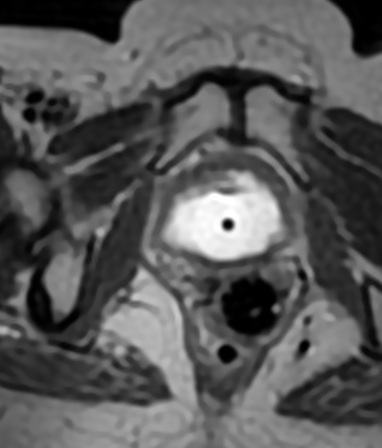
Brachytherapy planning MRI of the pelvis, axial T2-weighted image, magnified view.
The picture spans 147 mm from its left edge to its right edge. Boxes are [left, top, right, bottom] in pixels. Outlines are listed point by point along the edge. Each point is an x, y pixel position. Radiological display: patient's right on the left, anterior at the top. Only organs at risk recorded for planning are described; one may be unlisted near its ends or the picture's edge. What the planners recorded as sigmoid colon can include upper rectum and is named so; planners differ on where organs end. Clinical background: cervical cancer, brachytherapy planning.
This slice includes the urinary bladder and the rectum.
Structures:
- Urinary bladder: outline 214,153 251,155 288,186 298,229 257,261 210,265 151,247 153,220 170,186
- Rectum: outline 202,310 208,310 251,347 245,361 227,379 218,379 212,373 194,337 194,318